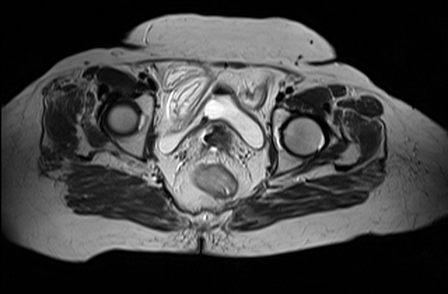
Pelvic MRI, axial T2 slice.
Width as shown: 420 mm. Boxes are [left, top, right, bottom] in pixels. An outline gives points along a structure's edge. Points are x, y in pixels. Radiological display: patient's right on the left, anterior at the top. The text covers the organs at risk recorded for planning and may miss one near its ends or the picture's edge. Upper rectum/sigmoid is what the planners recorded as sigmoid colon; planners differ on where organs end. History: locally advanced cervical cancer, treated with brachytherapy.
This image is taken about 1.5 cm above the center of the femoral heads. The bladder measures 101 x 67 mm (width x depth). A gap of 29 mm separates the bladder from the rectum on this image.
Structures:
- Bladder: outline 219,84 231,90 242,109 261,125 265,135 263,146 261,149 254,149 230,125 210,118 181,139 168,154 163,154 158,150 161,137 167,132 179,130 192,121 210,100 213,90
- Rectum: box [195, 164, 236, 199]
- Right femoral head: box [108, 102, 138, 131]
- Left femoral head: box [284, 119, 320, 152]